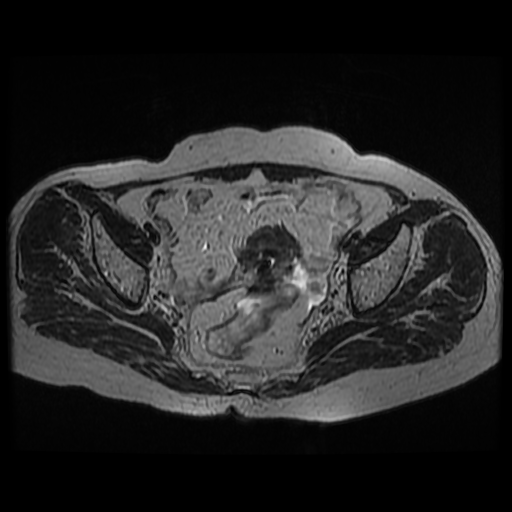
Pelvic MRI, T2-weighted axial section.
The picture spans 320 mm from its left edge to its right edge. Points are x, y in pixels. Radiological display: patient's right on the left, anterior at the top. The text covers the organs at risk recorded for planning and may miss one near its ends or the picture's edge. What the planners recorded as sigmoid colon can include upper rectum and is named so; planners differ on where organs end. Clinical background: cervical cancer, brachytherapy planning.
Level: about 3.5 cm above the center of the femoral heads. Organs at risk on this image: the upper rectum/sigmoid colon. The upper rectum/sigmoid colon lies across the midline.
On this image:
- Upper rectum/sigmoid colon: (254, 313)